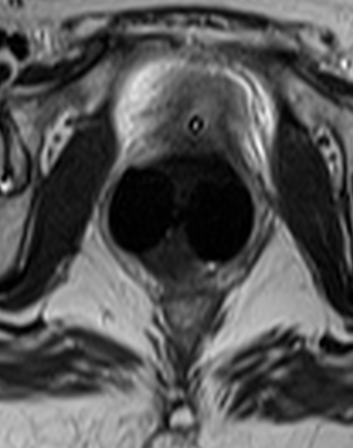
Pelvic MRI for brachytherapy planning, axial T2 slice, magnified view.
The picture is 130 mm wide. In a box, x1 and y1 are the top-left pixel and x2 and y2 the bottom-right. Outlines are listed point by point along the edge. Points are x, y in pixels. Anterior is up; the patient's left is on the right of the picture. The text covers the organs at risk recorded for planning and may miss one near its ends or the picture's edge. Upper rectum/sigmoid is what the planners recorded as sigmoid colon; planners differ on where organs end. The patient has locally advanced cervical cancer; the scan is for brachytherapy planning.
The urinary bladder measures 28 x 24 mm (width x depth). A gap of 57 mm separates the urinary bladder from the rectum on this image.
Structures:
- Urinary bladder: box x1=153 y1=75 x2=227 y2=138
- Rectum: box x1=163 y1=289 x2=220 y2=335